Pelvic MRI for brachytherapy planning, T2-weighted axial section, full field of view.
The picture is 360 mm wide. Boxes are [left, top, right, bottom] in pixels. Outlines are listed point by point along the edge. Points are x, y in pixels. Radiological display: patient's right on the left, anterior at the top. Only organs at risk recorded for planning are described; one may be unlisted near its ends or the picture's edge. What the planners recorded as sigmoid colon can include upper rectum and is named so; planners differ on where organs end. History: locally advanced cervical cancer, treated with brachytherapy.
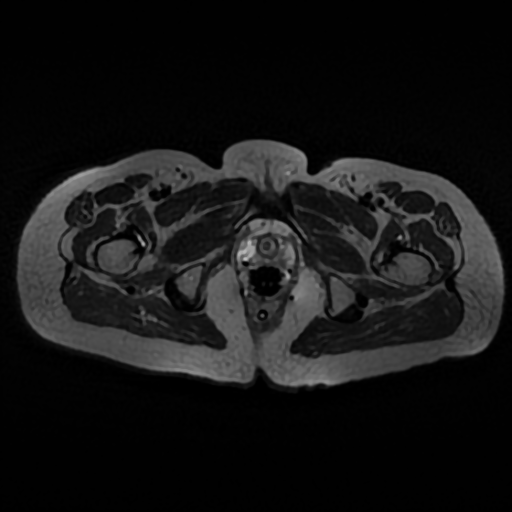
Level: about 3.5 cm caudal to the center of the femoral heads. Organs at risk on this image: the rectum. The rectum measures 25 x 20 mm (width x depth).
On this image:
- Rectum: box [246, 297, 281, 324]